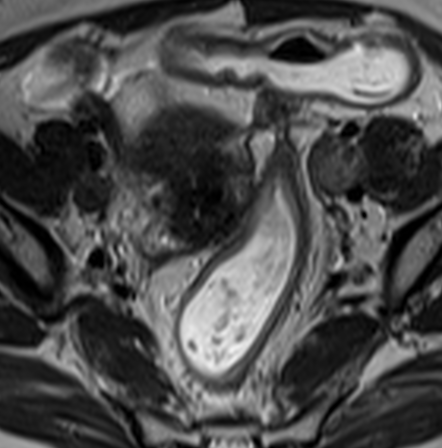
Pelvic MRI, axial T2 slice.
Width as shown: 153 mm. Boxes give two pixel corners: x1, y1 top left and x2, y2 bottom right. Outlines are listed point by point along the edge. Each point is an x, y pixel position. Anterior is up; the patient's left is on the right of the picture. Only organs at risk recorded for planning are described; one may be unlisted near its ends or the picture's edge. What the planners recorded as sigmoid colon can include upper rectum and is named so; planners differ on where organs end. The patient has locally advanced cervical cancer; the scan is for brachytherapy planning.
This slice includes the urinary bladder and the upper rectum/sigmoid. The upper rectum/sigmoid is seen across the midline.
Structures:
- Urinary bladder: outline 143,74 150,74 156,80 156,86 162,93 162,102 150,115 146,127 140,134 124,137 118,131 115,102 121,90
- Upper rectum/sigmoid: outline 279,143 292,150 292,168 301,181 304,266 260,358 235,380 216,380 175,352 175,323 251,219